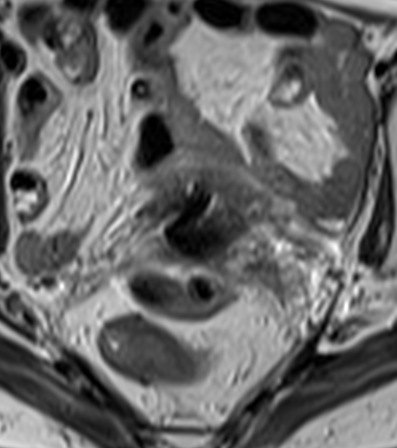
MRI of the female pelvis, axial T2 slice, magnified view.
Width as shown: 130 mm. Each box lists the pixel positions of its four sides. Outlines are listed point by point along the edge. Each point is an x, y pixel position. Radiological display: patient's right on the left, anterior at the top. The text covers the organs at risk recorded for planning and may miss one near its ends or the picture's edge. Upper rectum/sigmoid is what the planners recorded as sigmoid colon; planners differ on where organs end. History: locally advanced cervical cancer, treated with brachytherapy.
Organs at risk on this image: the urinary bladder and the rectum.
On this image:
- Urinary bladder: box left=124, top=74, right=153, bottom=99
- Rectum: outline (122, 312) (138, 312) (148, 322) (172, 332) (185, 346) (189, 356) (189, 379) (185, 383) (132, 379) (102, 359) (102, 326) (112, 316)